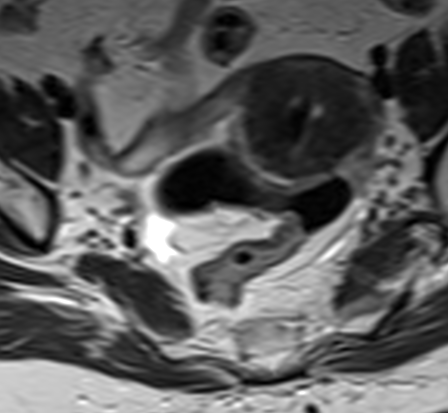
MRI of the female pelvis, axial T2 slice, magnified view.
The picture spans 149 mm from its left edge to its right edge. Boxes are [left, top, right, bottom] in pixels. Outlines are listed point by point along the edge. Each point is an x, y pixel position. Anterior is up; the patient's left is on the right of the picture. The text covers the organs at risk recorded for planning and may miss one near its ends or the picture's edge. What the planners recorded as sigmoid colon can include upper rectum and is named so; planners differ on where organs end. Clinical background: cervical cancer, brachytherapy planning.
The upper rectum/sigmoid colon lies across the midline.
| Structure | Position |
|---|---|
| upper rectum/sigmoid colon | outline 212,150 234,156 256,181 290,190 342,181 352,190 333,221 308,234 293,256 249,274 234,305 197,296 193,262 231,240 265,237 280,218 268,212 178,215 156,203 169,169 |